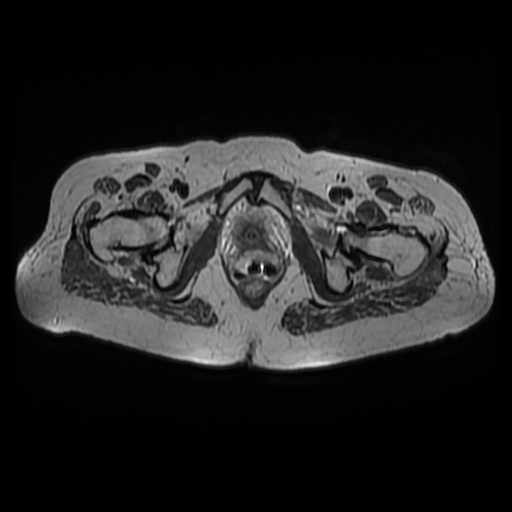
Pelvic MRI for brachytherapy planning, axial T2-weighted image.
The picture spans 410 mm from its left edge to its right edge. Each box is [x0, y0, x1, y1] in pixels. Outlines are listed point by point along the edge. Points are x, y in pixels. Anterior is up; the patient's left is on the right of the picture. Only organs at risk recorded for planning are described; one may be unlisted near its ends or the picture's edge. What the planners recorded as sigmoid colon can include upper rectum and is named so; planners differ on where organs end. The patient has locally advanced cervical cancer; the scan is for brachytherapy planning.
The slice passes about 1.5 cm caudal to the center of the femoral heads. This slice includes the rectum. The rectum measures 2.2 x 1.5 cm (width x depth).
Rectum: outline 252,280 265,281 269,285 267,291 258,298 253,298 249,296 243,289 244,283.